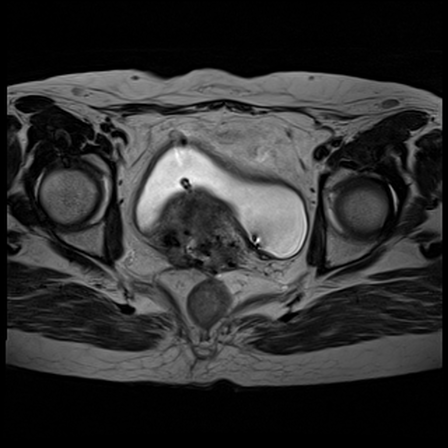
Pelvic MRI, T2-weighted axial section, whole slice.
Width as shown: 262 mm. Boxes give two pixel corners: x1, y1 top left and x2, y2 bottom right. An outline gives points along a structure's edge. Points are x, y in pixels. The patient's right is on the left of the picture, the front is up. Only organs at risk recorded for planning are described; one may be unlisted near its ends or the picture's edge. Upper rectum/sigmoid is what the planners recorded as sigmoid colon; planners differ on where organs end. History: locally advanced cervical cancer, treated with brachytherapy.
This image is taken about 1.5 cm cranial to the center of the femoral heads. This slice includes the urinary bladder, the rectum and both femoral heads. The urinary bladder measures 10.2 x 7.6 cm (width x depth). The rectum measures 2.6 x 2.9 cm (width x depth). A gap of 29 mm separates the urinary bladder from the rectum on this image.
Urinary bladder: outline 175,132 186,143 234,170 258,178 277,178 298,189 305,200 305,230 303,245 293,259 272,259 261,254 223,203 207,193 179,192 153,228 137,228 133,219 135,196 147,160.
Rectum: box x1=183 y1=279 x2=227 y2=328.
The right femoral head lies at box x1=39 y1=169 x2=100 y2=224.
The left femoral head is seen at box x1=336 y1=182 x2=390 y2=231.